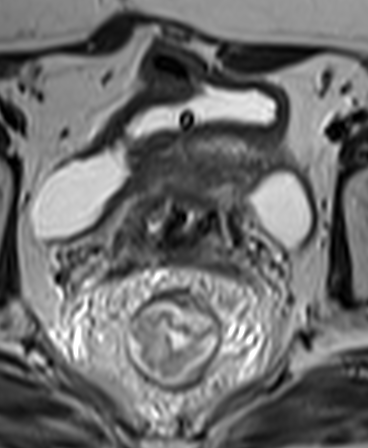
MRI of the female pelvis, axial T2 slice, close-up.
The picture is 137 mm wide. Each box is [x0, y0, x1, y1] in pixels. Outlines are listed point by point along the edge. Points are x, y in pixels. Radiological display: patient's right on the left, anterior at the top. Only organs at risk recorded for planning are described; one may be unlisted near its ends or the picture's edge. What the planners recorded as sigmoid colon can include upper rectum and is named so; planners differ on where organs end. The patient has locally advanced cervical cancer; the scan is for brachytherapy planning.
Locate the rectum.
Box [127, 289, 221, 390].
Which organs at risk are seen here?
Organs at risk on this slice: the urinary bladder and the rectum.
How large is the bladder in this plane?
The urinary bladder is 9.7 x 7.5 cm in width and depth on this image.
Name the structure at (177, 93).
Urinary bladder.
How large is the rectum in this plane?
The rectum is 3.5 x 3.8 cm in width and depth here.